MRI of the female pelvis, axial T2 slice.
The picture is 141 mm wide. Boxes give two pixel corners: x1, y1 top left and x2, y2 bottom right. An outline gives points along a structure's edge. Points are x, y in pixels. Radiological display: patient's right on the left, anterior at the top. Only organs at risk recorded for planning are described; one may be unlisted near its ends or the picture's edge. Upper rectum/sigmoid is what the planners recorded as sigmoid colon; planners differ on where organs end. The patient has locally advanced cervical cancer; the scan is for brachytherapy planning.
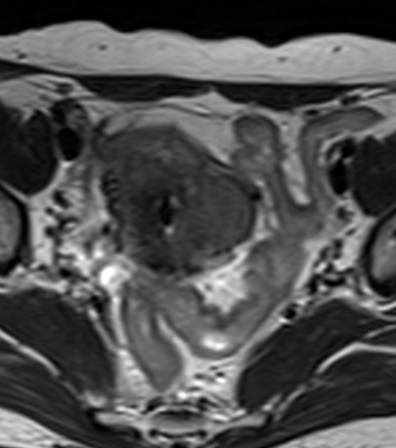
Organs at risk on this image: the upper rectum/sigmoid. The upper rectum/sigmoid lies across the midline.
On this image:
- Upper rectum/sigmoid: outline 275,236 290,236 305,248 302,266 278,302 230,350 201,356 156,317 183,359 180,374 159,388 132,353 126,290 144,281 180,284 225,314 254,290 254,251